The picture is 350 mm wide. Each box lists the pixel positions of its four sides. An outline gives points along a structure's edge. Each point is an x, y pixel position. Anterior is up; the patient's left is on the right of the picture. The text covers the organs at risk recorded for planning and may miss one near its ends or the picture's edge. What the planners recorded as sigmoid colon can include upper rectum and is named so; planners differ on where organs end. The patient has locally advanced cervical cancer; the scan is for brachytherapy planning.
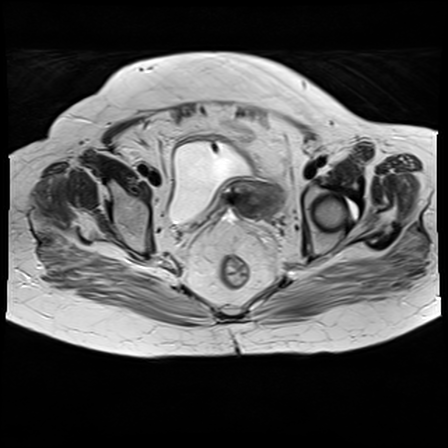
Brachytherapy planning MRI of the pelvis, axial T2 slice.
This image is taken about 1.5 cm cranial to the center of the femoral heads. The bladder and the rectum lie 38 mm apart at their closest.
Bladder: box left=167, top=136, right=252, bottom=223.
The rectum occupies box left=221, top=256, right=247, bottom=287.
The left femoral head is seen at box left=316, top=197, right=345, bottom=226.